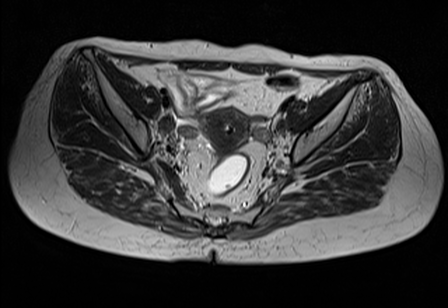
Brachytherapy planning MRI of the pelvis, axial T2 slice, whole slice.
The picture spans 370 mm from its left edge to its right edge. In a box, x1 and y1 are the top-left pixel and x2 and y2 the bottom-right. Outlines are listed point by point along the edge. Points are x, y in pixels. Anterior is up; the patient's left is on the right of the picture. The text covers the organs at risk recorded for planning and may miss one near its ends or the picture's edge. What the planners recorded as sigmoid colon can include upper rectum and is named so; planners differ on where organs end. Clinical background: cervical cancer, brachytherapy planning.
Level: about 5 cm cranial to the center of the femoral heads. This slice includes the rectum. The rectum is 3.6 x 3.5 cm in width and depth here.
[{"name": "rectum", "at": "box x1=206 y1=154 x2=248 y2=195"}]